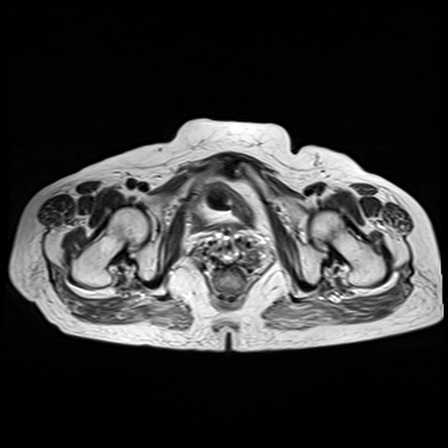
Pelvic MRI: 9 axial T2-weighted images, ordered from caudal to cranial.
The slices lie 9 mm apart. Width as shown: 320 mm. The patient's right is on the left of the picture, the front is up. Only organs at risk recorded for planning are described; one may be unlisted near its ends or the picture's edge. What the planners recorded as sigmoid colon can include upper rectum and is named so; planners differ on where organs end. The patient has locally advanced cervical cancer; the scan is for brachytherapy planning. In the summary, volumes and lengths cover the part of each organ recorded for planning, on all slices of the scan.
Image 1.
This image is taken about 1.5 cm below the center of the femoral heads. Organs at risk on this slice: the urinary bladder and the rectum. The urinary bladder measures 47 x 38 mm (width x depth).
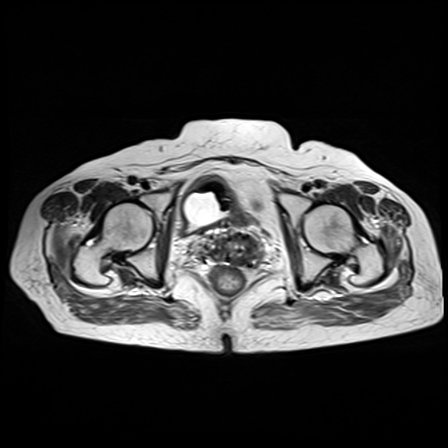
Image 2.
This image is taken near the widest part of the femoral heads. Organs at risk on this slice: the urinary bladder and the rectum. The urinary bladder and the rectum lie 26 mm apart at their closest.
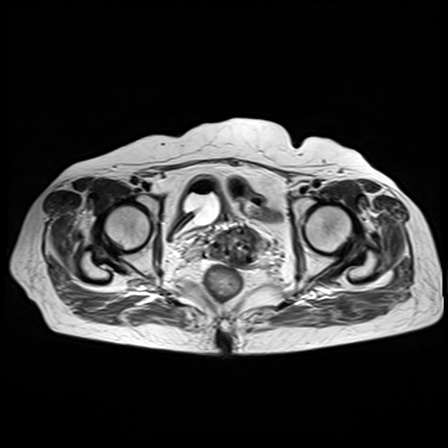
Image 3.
The slice passes near the widest part of the femoral heads. Organs at risk on this image: the urinary bladder, the rectum and both femoral heads. The urinary bladder and the rectum lie 28 mm apart at their closest.
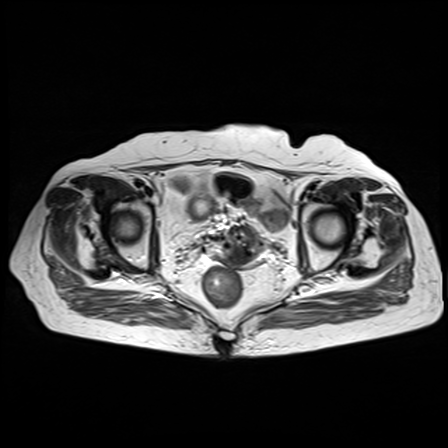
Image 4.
The slice passes about 1.5 cm above the center of the femoral heads. Organs at risk on this slice: the urinary bladder, the rectum and both femoral heads. A gap of 34 mm separates the urinary bladder from the rectum on this image.
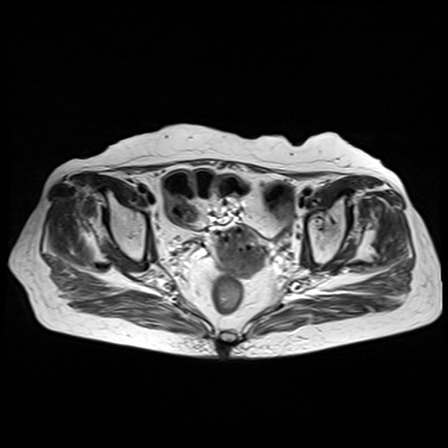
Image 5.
This image is taken about 2 cm above the center of the femoral heads. Organs at risk on this slice: the rectum.
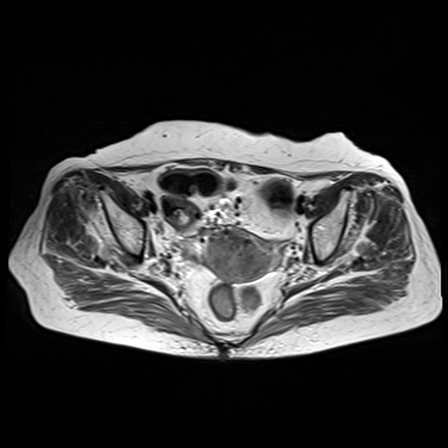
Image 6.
The slice passes about 3 cm above the center of the femoral heads. Organs at risk on this image: the rectum.
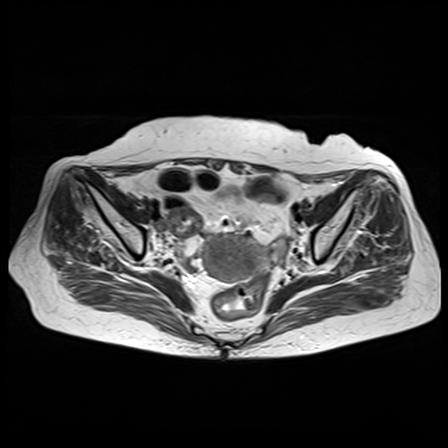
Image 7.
Level: about 4 cm above the center of the femoral heads. Organs at risk on this image: the upper rectum/sigmoid colon. The upper rectum/sigmoid colon lies across the midline.
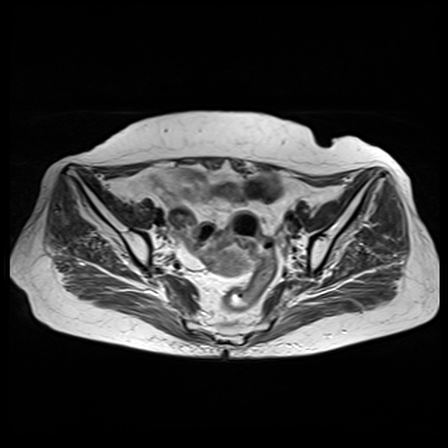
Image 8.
Level: about 5 cm above the center of the femoral heads. Organs at risk on this slice: the upper rectum/sigmoid colon. The upper rectum/sigmoid colon is seen to the patient's left of the midline.
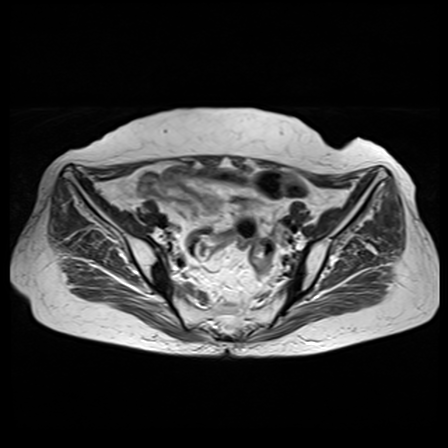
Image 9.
The slice passes about 6 cm above the center of the femoral heads. This slice includes the upper rectum/sigmoid colon. The upper rectum/sigmoid colon lies across the midline.
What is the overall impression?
Urinary bladder, as recorded: about 42 mL, 3.9 cm tall. The recorded part of the rectum is 6.0 cm tall, about 32 mL. The recorded part of the upper rectum/sigmoid colon is 2.4 cm tall, about 31 mL. The rectum is deepest on image 4 (32 mm front to back). The femoral heads are widest near image 3.